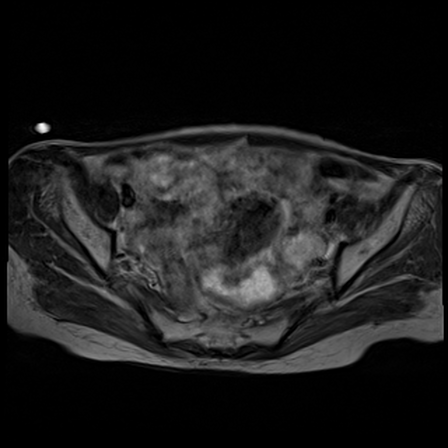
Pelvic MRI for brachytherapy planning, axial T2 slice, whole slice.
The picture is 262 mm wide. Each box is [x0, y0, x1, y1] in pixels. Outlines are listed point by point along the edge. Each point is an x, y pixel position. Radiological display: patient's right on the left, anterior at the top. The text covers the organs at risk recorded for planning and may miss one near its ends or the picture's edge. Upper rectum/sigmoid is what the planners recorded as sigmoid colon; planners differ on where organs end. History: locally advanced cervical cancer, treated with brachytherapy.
Level: about 5.5 cm above the center of the femoral heads. The upper rectum/sigmoid colon is seen to the patient's right of the midline.
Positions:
- Upper rectum/sigmoid colon: box [160, 242, 191, 306]